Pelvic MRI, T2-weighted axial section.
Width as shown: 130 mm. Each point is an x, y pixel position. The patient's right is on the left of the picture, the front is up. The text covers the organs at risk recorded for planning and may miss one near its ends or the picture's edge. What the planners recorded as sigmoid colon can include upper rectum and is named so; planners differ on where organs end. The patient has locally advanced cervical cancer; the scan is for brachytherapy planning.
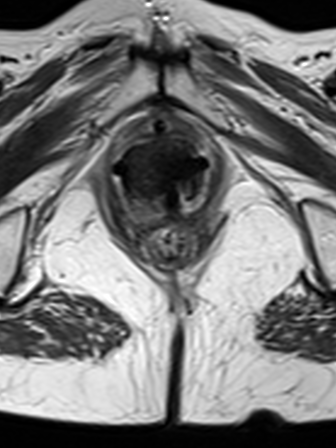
The rectum is 28 x 19 mm in width and depth here.
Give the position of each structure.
The rectum is seen at (180, 241).